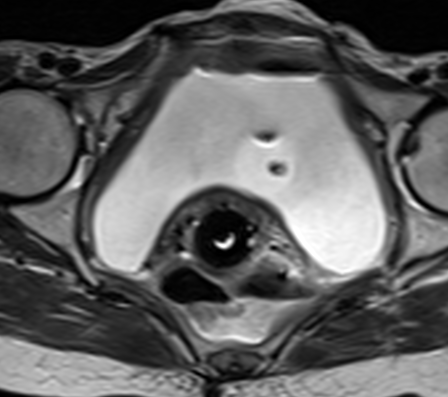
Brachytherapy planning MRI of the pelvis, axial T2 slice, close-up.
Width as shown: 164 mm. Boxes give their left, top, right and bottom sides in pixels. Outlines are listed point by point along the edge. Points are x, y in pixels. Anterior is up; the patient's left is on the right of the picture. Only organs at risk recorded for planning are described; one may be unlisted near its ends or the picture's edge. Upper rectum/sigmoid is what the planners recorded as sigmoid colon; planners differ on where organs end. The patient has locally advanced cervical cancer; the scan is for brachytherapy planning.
The bladder is 10.9 x 8.1 cm in width and depth on this image. The rectum measures 5.8 x 3.4 cm (width x depth).
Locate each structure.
The bladder lies at box left=90, top=56, right=385, bottom=277.
The rectum occupies box left=159, top=254, right=316, bottom=345.